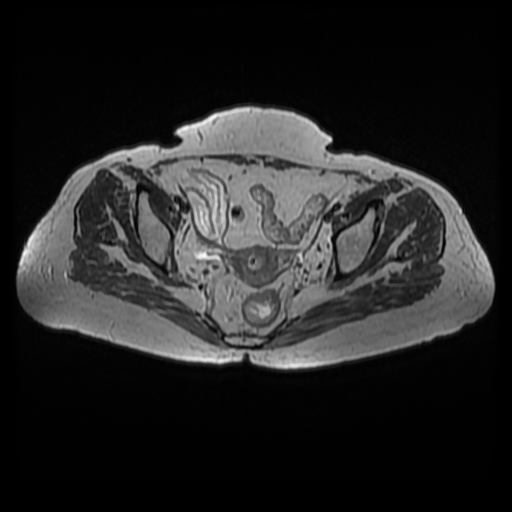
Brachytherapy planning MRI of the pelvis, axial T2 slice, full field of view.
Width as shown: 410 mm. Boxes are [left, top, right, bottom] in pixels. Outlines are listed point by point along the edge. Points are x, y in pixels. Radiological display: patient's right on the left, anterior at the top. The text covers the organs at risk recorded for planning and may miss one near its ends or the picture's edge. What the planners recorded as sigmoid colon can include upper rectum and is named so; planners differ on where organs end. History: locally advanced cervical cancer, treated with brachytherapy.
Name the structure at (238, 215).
Urinary bladder.
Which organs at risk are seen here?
Organs at risk on this slice: the urinary bladder and the rectum.
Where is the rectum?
Outline 265,289 277,291 282,301 281,310 275,319 264,324 252,324 242,313 243,303 249,294.
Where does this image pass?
This image is taken about 3 cm above the center of the femoral heads.
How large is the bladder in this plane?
The urinary bladder is 10 x 14 mm in width and depth on this image.